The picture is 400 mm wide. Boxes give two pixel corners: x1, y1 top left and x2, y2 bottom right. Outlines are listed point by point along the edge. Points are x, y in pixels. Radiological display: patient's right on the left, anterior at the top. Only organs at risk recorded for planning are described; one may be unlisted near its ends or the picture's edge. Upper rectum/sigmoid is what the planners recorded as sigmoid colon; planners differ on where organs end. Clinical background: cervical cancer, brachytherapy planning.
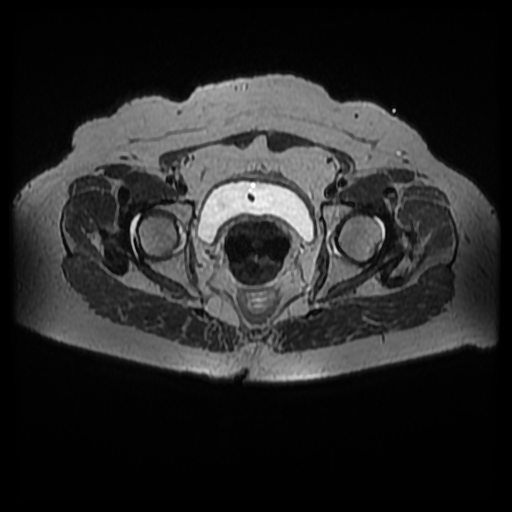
Pelvic MRI, axial T2-weighted image, full field of view.
The slice passes near the center of the femoral heads. The bladder is 9.4 x 5.6 cm in width and depth on this image.
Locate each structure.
The bladder occupies box x1=197 y1=172 x2=316 y2=243.
The rectum lies at box x1=236 y1=287 x2=278 y2=323.
The right femoral head lies at box x1=139 y1=212 x2=178 y2=255.
Left femoral head: box x1=340 y1=216 x2=380 y2=261.